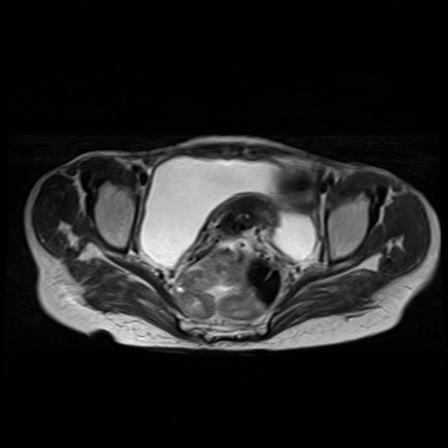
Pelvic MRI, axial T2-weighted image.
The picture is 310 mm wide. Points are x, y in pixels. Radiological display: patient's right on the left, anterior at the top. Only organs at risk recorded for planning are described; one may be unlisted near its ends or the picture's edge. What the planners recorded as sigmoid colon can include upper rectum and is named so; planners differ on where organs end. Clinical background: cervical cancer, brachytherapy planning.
The slice passes about 3 cm cranial to the center of the femoral heads. Organs at risk on this image: the urinary bladder and the rectum. The rectum measures 72 x 49 mm (width x depth).
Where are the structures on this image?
Urinary bladder: (185, 192).
The rectum lies at (241, 287).